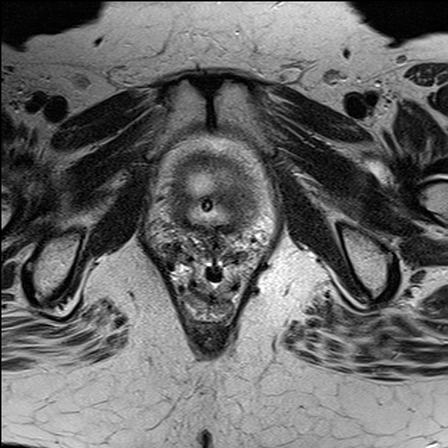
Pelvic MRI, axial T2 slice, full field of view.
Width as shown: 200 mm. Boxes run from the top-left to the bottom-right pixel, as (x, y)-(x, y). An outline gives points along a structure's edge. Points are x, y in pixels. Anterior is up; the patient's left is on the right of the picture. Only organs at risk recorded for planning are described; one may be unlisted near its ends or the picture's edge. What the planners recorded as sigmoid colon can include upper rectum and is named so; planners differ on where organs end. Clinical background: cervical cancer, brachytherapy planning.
Level: about 2.5 cm below the center of the femoral heads. The bladder measures 38 x 23 mm (width x depth). The rectum is 22 x 17 mm in width and depth here.
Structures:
- Bladder: box (165, 154)-(248, 205)
- Rectum: box (181, 288)-(230, 325)